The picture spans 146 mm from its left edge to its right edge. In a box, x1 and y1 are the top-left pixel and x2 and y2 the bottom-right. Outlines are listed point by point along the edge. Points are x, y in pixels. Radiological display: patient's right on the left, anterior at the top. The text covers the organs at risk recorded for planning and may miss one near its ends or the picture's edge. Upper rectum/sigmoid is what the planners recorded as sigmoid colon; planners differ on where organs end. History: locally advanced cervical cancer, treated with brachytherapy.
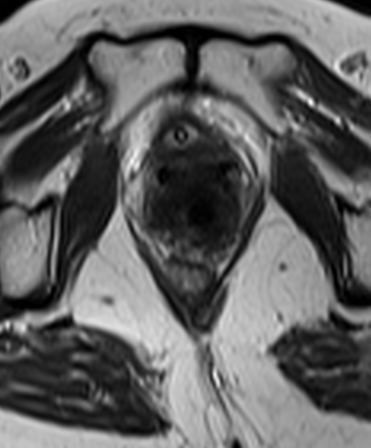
MRI of the female pelvis, axial T2-weighted image, magnified view.
This slice includes the rectum. The rectum is 20 x 19 mm in width and depth here.
The rectum lies at box x1=162 y1=255 x2=212 y2=301.